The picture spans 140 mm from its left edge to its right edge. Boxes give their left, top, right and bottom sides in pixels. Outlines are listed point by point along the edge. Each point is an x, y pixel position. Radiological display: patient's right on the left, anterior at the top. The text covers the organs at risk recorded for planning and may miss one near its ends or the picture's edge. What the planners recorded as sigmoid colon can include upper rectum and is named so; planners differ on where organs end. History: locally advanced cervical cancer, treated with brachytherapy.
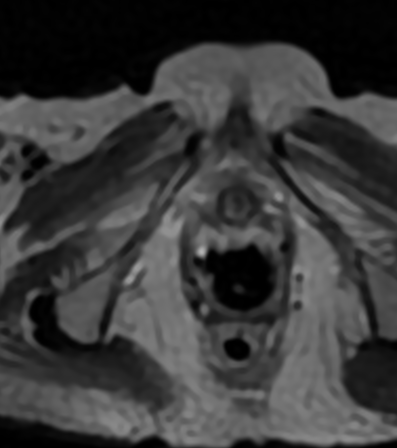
MRI of the female pelvis, axial T2-weighted image, cropped.
The rectum measures 24 x 19 mm (width x depth).
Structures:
- Rectum: outline (215, 320) (269, 320) (274, 322) (276, 330) (269, 343) (250, 364) (238, 370) (229, 370) (219, 360) (215, 349) (215, 334) (208, 328) (211, 322)